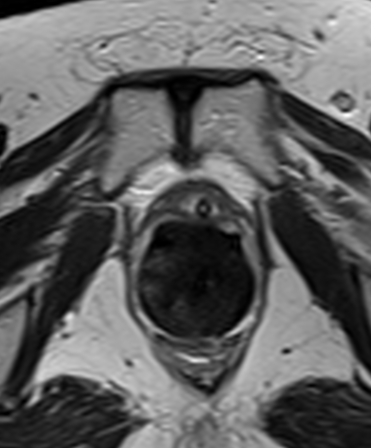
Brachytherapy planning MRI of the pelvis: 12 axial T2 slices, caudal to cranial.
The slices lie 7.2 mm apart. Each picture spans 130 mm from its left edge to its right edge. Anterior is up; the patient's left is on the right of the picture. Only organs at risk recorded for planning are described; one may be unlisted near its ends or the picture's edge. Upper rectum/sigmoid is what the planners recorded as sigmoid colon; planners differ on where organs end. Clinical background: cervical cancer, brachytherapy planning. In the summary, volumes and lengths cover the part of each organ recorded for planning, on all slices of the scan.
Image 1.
This slice includes the rectum. The rectum measures 31 x 18 mm (width x depth).
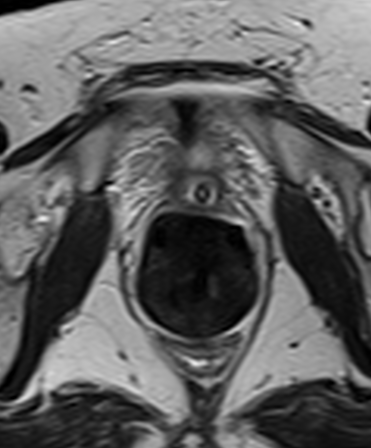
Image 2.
Organs at risk on this slice: the bladder and the rectum. The bladder is 18 x 13 mm in width and depth on this image. The bladder and the rectum lie 58 mm apart at their closest.
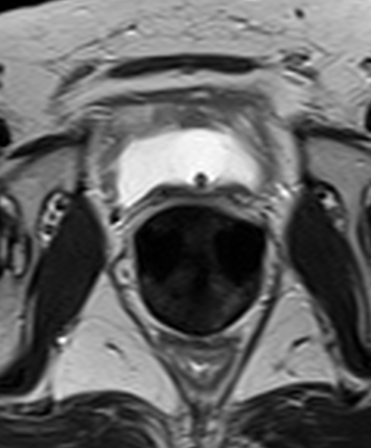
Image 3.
This slice includes the bladder and the rectum. The rectum measures 27 x 19 mm (width x depth). The bladder and the rectum lie 44 mm apart at their closest.
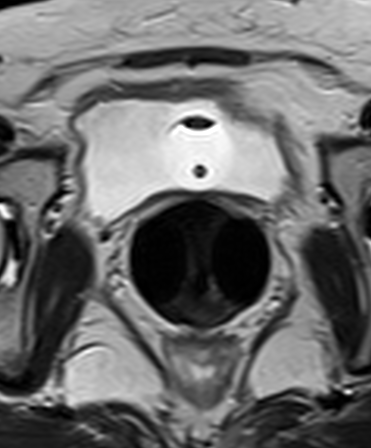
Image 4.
This slice includes the bladder and the rectum. The bladder is 82 x 50 mm in width and depth on this image.
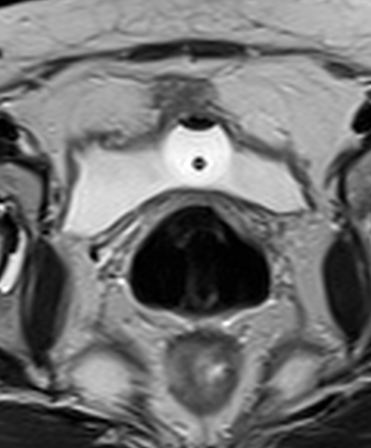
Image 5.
Organs at risk on this image: the bladder and the rectum. The bladder measures 89 x 57 mm (width x depth). The rectum measures 28 x 31 mm (width x depth).
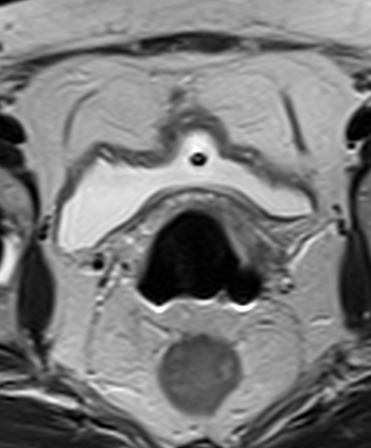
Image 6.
Organs at risk on this image: the bladder and the rectum. The bladder is 92 x 57 mm in width and depth on this image. The bladder and the rectum lie 44 mm apart at their closest.
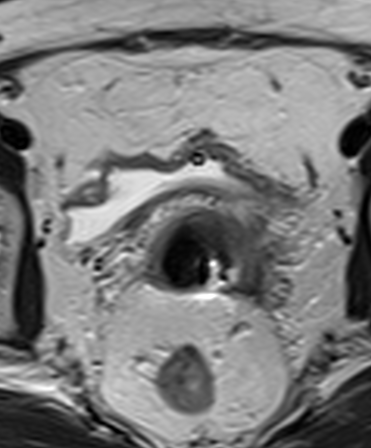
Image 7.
Organs at risk on this image: the bladder and the rectum. The bladder measures 81 x 43 mm (width x depth). The rectum measures 20 x 23 mm (width x depth).
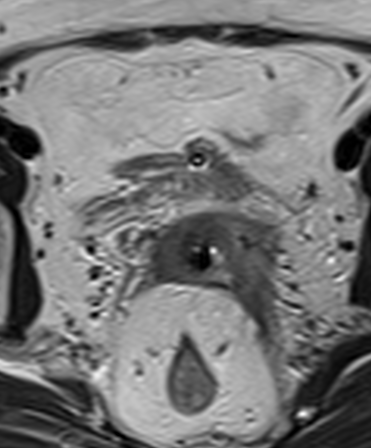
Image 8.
This slice includes the bladder and the rectum.
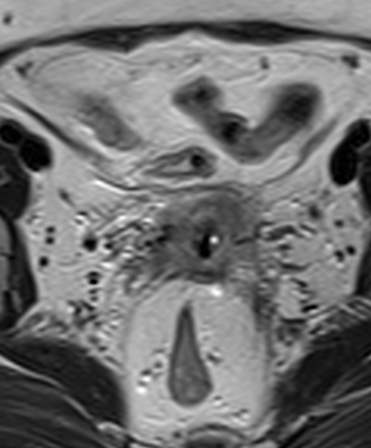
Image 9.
Organs at risk on this slice: the bladder and the upper rectum/sigmoid.
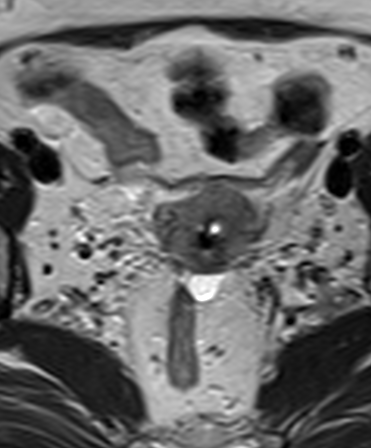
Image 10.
Organs at risk on this slice: the upper rectum/sigmoid. The upper rectum/sigmoid is seen to the patient's right of the midline.
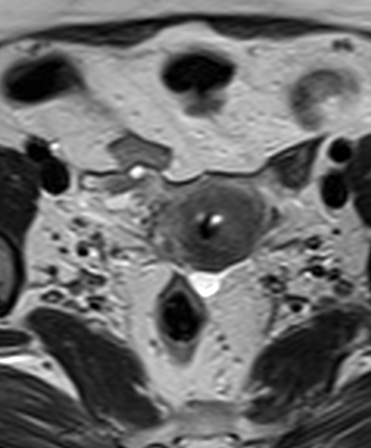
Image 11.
Organs at risk on this slice: the upper rectum/sigmoid. The upper rectum/sigmoid lies to the patient's right of the midline.
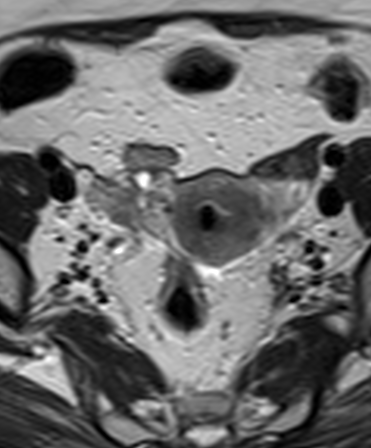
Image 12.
Organs at risk on this slice: the upper rectum/sigmoid.
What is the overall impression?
Bladder, as recorded: about 91 mL, 5.8 cm tall. Rectum, recorded part: about 22 mL over 5.4 cm. The recorded part of the upper rectum/sigmoid is 3.2 cm tall, about 11 mL. The rectum is deepest on image 5 (31 mm front to back).